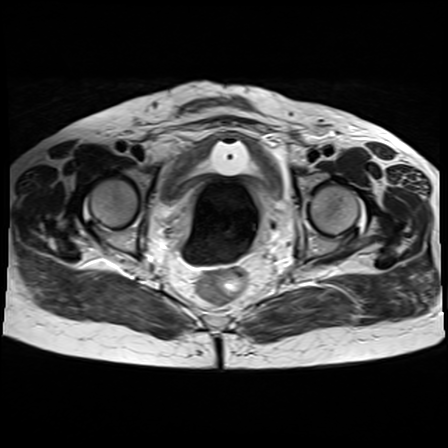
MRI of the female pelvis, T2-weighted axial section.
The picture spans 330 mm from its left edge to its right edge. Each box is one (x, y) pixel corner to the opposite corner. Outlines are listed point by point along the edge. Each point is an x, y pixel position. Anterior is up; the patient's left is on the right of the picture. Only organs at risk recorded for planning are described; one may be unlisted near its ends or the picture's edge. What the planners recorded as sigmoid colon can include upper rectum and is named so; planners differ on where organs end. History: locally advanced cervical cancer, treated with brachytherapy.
This image is taken near the center of the femoral heads. The urinary bladder measures 91 x 53 mm (width x depth). The rectum measures 41 x 30 mm (width x depth). In this plane the right femoral head is 37 mm across and the left 38 mm.
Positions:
- Urinary bladder: outline 219,130 240,130 258,139 270,150 283,181 280,198 269,198 255,177 209,174 175,198 163,199 161,186 178,157
- Rectum: outline 233,265 245,268 248,273 248,282 238,296 226,304 213,304 196,296 195,279 203,269
- Right femoral head: outline 109,178 129,184 136,195 135,213 118,226 109,226 97,219 90,206 94,186
- Left femoral head: outline 329,185 340,186 352,192 357,203 353,221 339,231 322,231 317,227 312,219 314,200 317,195